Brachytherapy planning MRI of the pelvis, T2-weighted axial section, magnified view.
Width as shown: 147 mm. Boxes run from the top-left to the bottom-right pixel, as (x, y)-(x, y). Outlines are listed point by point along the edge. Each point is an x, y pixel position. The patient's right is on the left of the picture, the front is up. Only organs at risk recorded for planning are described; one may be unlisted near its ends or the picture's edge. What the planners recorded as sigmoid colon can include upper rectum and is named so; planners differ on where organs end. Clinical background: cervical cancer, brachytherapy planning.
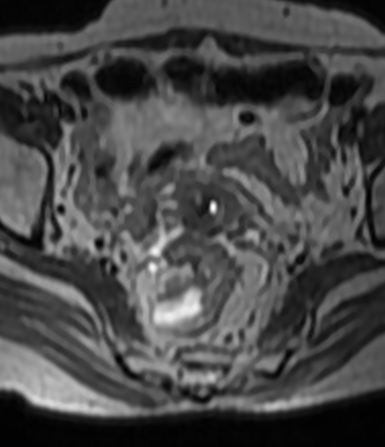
The upper rectum/sigmoid colon lies across the midline.
Structures:
- Urinary bladder: box (239, 108)-(260, 125)
- Upper rectum/sigmoid colon: box (153, 237)-(240, 334)